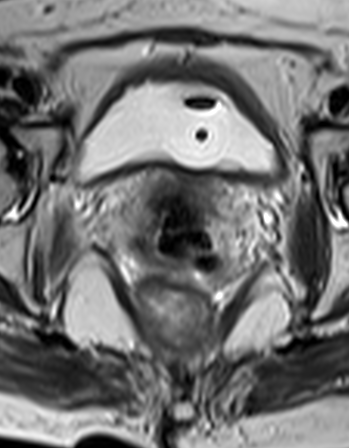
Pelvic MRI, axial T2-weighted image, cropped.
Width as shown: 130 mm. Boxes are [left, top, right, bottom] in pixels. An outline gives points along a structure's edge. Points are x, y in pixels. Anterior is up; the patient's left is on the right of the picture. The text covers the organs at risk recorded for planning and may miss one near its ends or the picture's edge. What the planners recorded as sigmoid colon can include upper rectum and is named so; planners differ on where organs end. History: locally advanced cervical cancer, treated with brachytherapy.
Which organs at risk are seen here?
Organs at risk on this image: the urinary bladder and the rectum.
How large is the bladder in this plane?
The urinary bladder is 82 x 50 mm in width and depth on this image.
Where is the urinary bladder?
Outline 159,54 184,54 234,76 274,125 287,150 287,169 265,181 166,166 79,184 69,175 69,159 97,97 135,60.
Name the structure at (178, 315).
Rectum.
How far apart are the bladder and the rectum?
The urinary bladder and the rectum lie 39 mm apart at their closest.